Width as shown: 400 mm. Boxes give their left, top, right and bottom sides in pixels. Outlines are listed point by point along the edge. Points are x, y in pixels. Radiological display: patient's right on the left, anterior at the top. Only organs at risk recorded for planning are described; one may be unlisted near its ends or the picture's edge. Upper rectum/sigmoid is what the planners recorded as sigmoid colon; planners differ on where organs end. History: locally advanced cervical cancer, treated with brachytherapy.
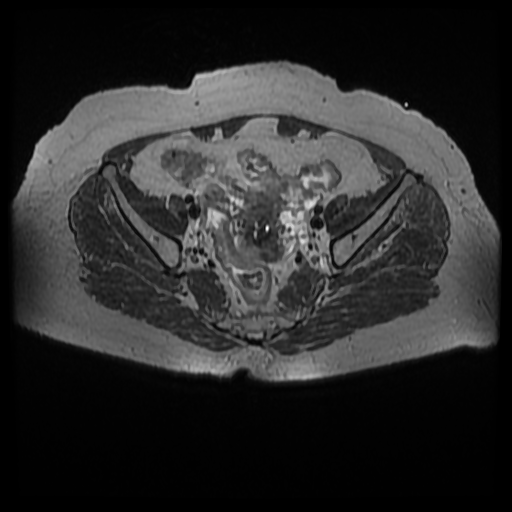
Pelvic MRI for brachytherapy planning, axial T2 slice.
Level: about 5 cm cranial to the center of the femoral heads.
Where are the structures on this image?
The upper rectum/sigmoid colon is seen at outline (210, 205) (221, 207) (230, 215) (234, 246) (241, 258) (251, 264) (264, 264) (268, 268) (270, 289) (260, 301) (247, 301) (217, 258) (205, 224) (205, 212).